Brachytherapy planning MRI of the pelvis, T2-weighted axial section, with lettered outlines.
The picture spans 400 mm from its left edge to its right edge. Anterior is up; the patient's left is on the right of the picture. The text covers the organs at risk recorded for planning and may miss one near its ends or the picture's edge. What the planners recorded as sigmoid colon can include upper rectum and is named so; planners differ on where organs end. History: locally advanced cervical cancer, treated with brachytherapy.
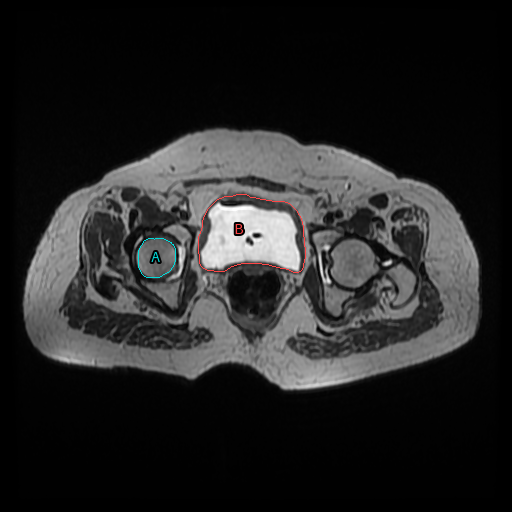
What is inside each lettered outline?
A: right femoral head
B: urinary bladder
The slice passes near the widest part of the femoral heads.